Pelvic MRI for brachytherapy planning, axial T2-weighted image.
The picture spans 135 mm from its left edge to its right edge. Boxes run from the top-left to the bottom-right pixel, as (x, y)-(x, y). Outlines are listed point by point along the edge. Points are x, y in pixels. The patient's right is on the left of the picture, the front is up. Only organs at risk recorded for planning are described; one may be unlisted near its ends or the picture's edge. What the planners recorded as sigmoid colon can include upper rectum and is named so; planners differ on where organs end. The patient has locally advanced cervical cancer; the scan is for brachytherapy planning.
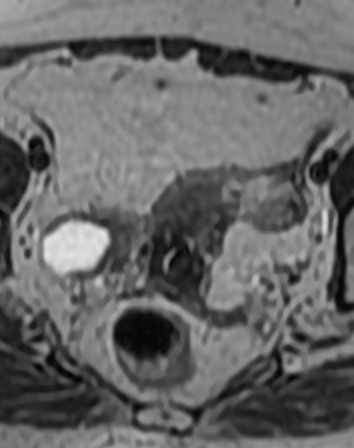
Organs at risk on this slice: the urinary bladder and the rectum.
The urinary bladder lies at box (37, 215)-(132, 274).
The rectum occupies box (113, 304)-(192, 389).